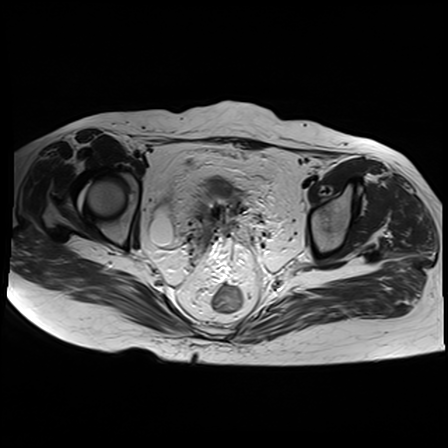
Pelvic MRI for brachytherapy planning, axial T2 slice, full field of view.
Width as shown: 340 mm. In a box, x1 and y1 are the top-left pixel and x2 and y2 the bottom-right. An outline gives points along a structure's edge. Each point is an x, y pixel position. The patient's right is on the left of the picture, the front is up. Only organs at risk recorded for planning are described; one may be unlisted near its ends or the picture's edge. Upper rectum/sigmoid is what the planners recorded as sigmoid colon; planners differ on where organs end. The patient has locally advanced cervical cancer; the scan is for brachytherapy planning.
Level: about 1.5 cm cranial to the center of the femoral heads. Organs at risk on this image: the bladder, the rectum and the right femoral head. The rectum is 22 x 23 mm in width and depth here.
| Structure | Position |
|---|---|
| bladder | outline 186,158 191,161 191,167 178,184 175,191 175,196 171,203 171,220 174,227 174,234 167,244 156,245 150,240 150,223 153,212 160,200 168,192 171,181 182,167 184,161 |
| rectum | outline 224,283 235,286 241,293 241,305 233,312 220,312 213,307 213,297 |
| right femoral head | outline 101,179 114,181 126,192 122,206 112,214 98,214 88,206 88,192 |